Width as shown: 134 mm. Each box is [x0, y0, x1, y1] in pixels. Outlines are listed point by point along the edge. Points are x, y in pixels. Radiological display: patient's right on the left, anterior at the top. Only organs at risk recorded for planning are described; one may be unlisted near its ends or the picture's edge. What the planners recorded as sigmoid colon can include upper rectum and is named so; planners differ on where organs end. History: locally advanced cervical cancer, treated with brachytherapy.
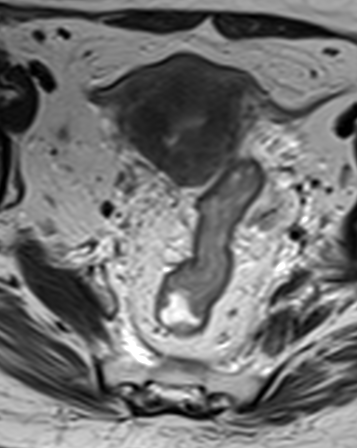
Brachytherapy planning MRI of the pelvis, axial T2-weighted image, magnified view.
Organs at risk on this slice: the upper rectum/sigmoid colon. The upper rectum/sigmoid colon lies across the midline.
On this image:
- Upper rectum/sigmoid colon: outline 244,162 258,167 261,182 230,235 230,272 196,331 165,326 159,289 193,246 198,201